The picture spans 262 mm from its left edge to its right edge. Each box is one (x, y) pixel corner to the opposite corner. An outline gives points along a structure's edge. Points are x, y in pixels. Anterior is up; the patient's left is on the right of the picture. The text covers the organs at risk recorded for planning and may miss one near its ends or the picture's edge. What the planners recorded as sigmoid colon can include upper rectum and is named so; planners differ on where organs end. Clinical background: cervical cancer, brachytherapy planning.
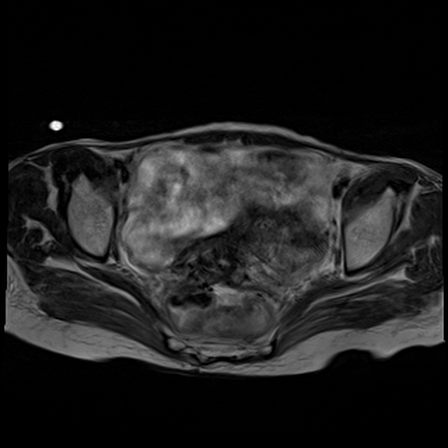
Pelvic MRI for brachytherapy planning, T2-weighted axial section.
This image is taken about 3.5 cm above the center of the femoral heads. The upper rectum/sigmoid lies across the midline.
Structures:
- Upper rectum/sigmoid: outline 171,283 185,287 196,297 224,308 237,308 258,298 269,298 273,303 273,319 262,332 249,339 188,336 175,326 165,305 165,291